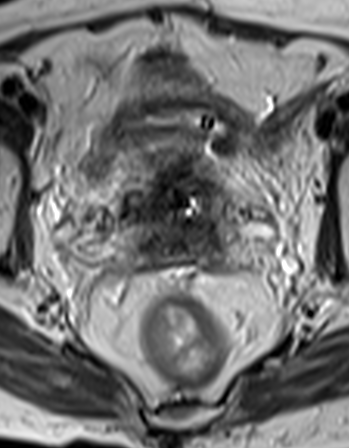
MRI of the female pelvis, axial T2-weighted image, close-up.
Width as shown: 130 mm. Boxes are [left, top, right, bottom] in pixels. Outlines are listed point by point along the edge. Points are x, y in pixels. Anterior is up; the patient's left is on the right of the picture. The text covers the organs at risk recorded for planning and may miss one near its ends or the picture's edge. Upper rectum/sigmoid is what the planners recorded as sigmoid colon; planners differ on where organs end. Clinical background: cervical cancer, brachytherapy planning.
This slice includes the bladder and the rectum.
The bladder occupies outline 156,38 178,45 209,85 265,125 268,144 259,153 138,147 125,150 100,175 82,166 119,100 128,63.
The rectum occupies outline 175,293 200,299 228,327 228,355 218,371 203,383 172,380 150,361 138,339 138,321 144,308 159,296.